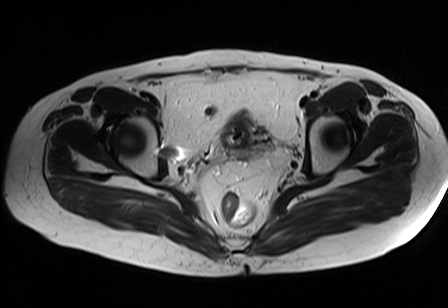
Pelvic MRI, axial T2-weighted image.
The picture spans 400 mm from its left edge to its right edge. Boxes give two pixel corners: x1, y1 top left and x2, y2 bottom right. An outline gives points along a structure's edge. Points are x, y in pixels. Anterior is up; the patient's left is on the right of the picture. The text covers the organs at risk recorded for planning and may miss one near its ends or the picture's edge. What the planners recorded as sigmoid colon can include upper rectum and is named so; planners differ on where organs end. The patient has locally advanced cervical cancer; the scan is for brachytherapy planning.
This image is taken about 1.5 cm above the center of the femoral heads. Organs at risk on this image: the bladder, the rectum and the right femoral head.
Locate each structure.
The bladder lies at outline 209,105 213,105 216,108 216,111 212,116 209,116 205,112 205,109.
Rectum: outline 228,191 235,191 255,207 254,216 241,227 230,226 221,216 221,199.
The right femoral head lies at outline 126,130 133,132 139,137 137,144 132,149 125,149 121,144 121,137.